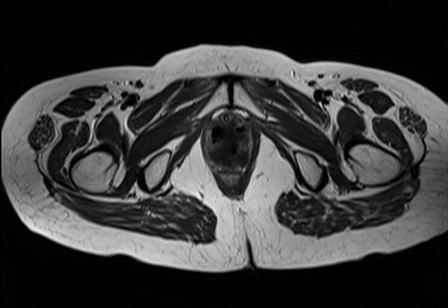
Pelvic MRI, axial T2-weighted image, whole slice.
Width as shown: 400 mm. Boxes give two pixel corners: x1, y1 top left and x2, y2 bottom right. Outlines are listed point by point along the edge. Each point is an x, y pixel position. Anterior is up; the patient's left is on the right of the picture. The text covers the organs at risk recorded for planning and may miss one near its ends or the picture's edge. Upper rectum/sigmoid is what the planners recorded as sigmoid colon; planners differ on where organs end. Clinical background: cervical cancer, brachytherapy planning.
Level: about 4 cm caudal to the center of the femoral heads. The rectum measures 24 x 15 mm (width x depth).
The rectum is seen at outline 219,171 223,172 238,172 241,175 241,178 234,186 230,186 224,184 216,175.